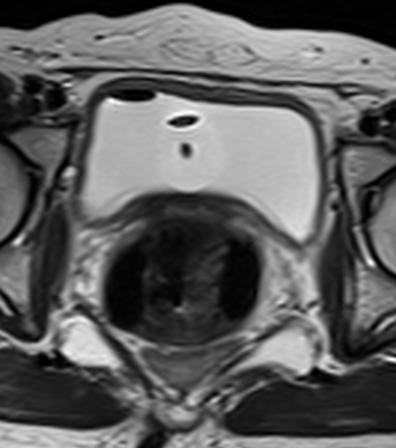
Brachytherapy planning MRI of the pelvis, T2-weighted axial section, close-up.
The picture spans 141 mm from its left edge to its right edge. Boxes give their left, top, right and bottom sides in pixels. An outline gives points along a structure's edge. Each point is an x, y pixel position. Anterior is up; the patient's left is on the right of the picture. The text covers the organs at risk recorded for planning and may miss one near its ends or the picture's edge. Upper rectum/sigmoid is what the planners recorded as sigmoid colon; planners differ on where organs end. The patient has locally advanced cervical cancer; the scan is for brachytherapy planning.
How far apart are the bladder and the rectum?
The urinary bladder and the rectum lie 41 mm apart at their closest.
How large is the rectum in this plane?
The rectum measures 3.4 x 1.9 cm (width x depth).
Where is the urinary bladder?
Box left=75, top=77, right=327, bottom=243.
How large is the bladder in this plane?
The urinary bladder measures 9.0 x 6.0 cm (width x depth).
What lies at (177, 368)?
Rectum.